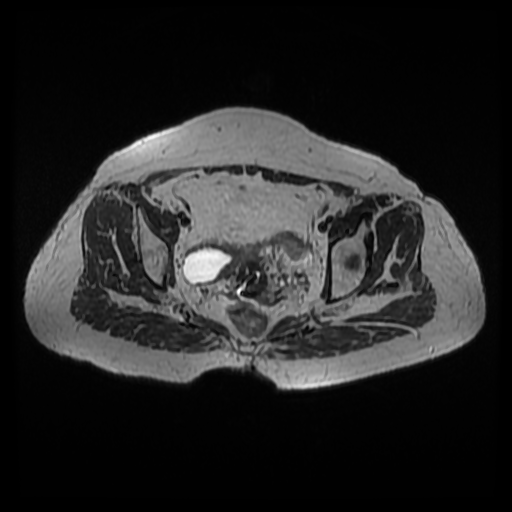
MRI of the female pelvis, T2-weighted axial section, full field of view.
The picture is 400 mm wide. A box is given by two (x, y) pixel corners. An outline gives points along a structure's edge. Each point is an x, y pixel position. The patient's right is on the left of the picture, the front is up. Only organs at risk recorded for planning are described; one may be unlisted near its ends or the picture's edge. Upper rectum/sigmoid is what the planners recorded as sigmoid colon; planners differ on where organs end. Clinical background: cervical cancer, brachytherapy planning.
Level: about 2 cm above the center of the femoral heads. The rectum measures 3.4 x 2.7 cm (width x depth).
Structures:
- Urinary bladder: outline (275, 232) (291, 232) (308, 242) (306, 253) (298, 259) (292, 259) (270, 241) (259, 249) (258, 260) (240, 265) (228, 275) (207, 283) (185, 280) (183, 257) (193, 246) (212, 243) (243, 249)
- Rectum: outline (237, 301) (250, 302) (255, 311) (266, 317) (267, 324) (259, 334) (245, 335) (241, 333) (228, 317) (225, 311) (226, 304)